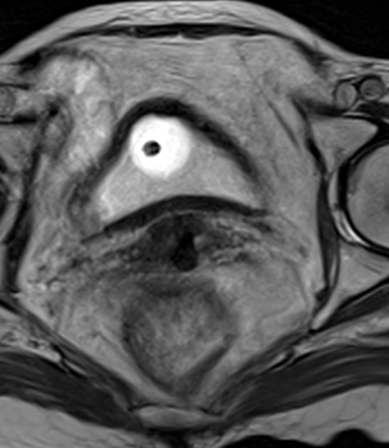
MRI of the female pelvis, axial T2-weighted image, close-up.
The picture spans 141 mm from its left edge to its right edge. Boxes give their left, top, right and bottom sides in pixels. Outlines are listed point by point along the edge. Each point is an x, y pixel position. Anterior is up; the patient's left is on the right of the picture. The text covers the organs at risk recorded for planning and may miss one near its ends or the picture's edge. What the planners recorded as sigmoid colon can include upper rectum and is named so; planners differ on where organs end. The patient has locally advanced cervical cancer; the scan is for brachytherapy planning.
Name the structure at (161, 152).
Urinary bladder.
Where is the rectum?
Box left=120, top=280, right=231, bottom=385.
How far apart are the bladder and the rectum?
A gap of 24 mm separates the urinary bladder from the rectum on this image.
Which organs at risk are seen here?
This slice includes the urinary bladder and the rectum.
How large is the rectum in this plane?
The rectum is 41 x 38 mm in width and depth here.